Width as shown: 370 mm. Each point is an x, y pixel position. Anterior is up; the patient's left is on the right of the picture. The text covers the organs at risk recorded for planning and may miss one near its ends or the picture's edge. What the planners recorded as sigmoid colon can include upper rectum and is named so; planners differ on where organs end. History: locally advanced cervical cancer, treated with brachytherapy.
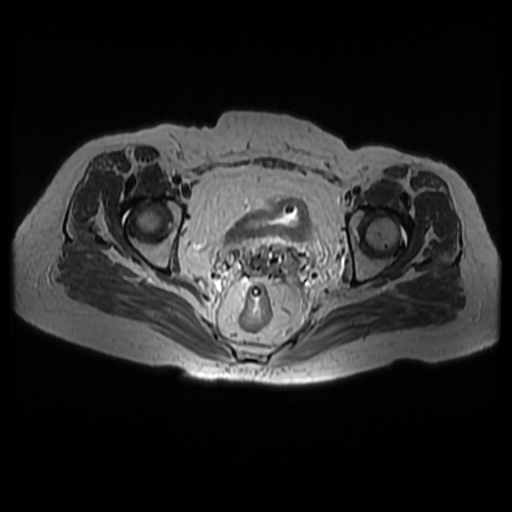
Pelvic MRI, axial T2-weighted image, full field of view.
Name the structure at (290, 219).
Bladder.
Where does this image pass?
Level: about 1.5 cm cranial to the center of the femoral heads.
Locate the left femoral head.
(382, 234).
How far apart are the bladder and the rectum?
The bladder and the rectum lie 33 mm apart at their closest.
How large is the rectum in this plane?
The rectum measures 25 x 36 mm (width x depth).
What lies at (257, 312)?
Rectum.